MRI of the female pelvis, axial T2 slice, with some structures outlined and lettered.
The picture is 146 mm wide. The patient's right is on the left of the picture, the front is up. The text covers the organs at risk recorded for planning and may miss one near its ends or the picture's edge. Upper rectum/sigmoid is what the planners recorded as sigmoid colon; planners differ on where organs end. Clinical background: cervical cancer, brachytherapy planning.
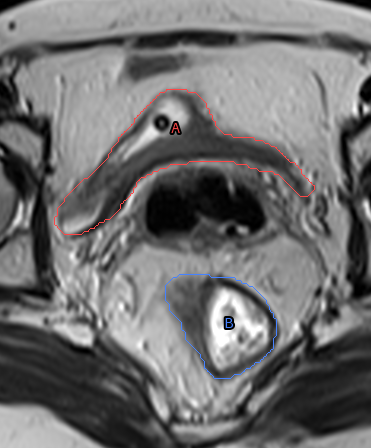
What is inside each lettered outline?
A: bladder
B: rectum
The bladder is 10.2 x 5.8 cm in width and depth on this image. The rectum is 4.4 x 4.1 cm in width and depth here. A gap of 34 mm separates the bladder from the rectum on this image.